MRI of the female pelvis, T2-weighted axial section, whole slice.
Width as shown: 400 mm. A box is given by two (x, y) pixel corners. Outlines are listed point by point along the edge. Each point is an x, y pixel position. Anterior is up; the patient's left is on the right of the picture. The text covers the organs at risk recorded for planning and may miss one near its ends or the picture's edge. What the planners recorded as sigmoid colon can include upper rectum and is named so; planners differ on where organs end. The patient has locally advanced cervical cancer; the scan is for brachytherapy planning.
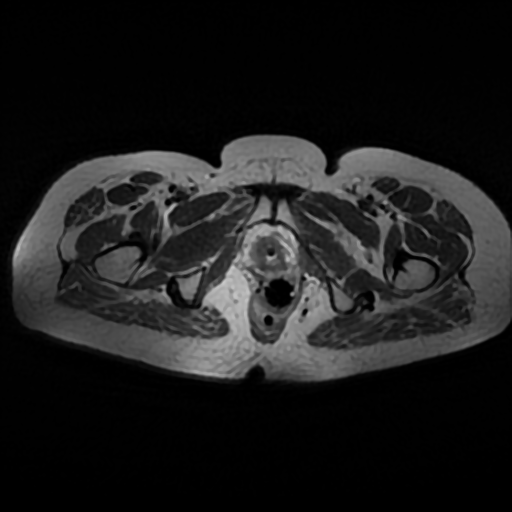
This image is taken about 4 cm below the center of the femoral heads. Organs at risk on this slice: the urinary bladder. The urinary bladder measures 2.7 x 2.4 cm (width x depth).
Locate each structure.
The urinary bladder occupies outline (262, 236) (275, 237) (282, 245) (282, 254) (279, 257) (267, 254) (260, 266) (249, 257) (249, 248) (253, 241).